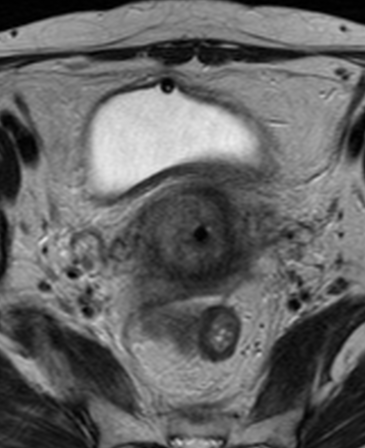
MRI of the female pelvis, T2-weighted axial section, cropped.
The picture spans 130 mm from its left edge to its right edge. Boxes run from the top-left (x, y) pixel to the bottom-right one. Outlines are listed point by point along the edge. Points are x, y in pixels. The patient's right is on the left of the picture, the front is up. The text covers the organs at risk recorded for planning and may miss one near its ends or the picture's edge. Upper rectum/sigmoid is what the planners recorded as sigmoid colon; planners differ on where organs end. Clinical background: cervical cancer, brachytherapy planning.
Organs at risk on this image: the bladder and the upper rectum/sigmoid colon. The bladder is 6.9 x 4.4 cm in width and depth on this image. The upper rectum/sigmoid colon lies across the midline.
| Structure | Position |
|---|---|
| bladder | outline 163,77 267,127 276,141 272,168 256,179 238,179 177,165 114,199 93,195 84,184 84,123 93,100 |
| upper rectum/sigmoid colon | outline 141,267 170,276 184,308 229,308 238,317 235,348 222,360 202,360 147,335 134,317 134,274 |